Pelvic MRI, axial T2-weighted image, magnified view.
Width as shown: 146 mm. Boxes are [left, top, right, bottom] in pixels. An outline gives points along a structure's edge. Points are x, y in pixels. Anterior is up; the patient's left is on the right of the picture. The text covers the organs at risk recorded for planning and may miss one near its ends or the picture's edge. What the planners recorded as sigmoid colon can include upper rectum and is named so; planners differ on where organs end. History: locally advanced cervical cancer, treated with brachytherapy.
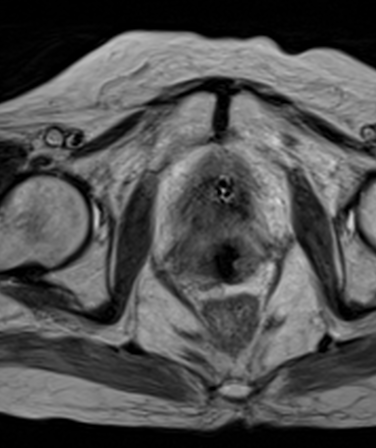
The rectum measures 21 x 21 mm (width x depth).
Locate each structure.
The rectum is seen at box [203, 294, 257, 347].